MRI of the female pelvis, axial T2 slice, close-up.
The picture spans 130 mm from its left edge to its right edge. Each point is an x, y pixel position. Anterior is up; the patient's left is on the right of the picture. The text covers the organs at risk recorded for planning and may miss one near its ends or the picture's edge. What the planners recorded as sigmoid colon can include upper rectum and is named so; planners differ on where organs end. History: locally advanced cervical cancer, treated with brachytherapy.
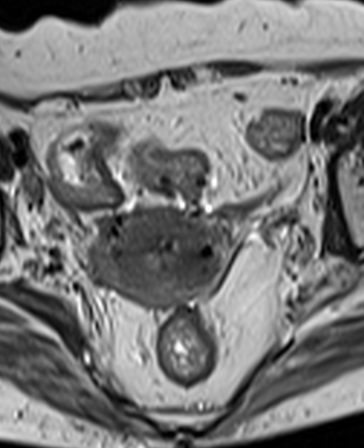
Organs at risk on this slice: the rectum. The rectum measures 2.2 x 2.8 cm (width x depth).
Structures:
- Rectum: (189, 345)